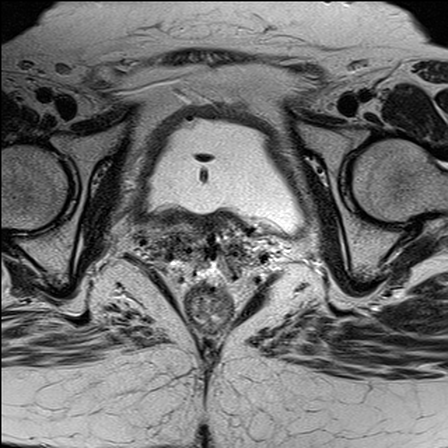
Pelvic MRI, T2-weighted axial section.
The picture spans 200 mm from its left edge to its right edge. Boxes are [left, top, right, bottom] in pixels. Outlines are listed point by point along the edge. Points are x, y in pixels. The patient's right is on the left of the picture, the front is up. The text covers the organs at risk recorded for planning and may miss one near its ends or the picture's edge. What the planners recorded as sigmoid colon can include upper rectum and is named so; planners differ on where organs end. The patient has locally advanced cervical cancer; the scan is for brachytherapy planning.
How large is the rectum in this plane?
The rectum is 2.2 x 2.3 cm in width and depth here.
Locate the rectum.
Box [185, 283, 233, 334].
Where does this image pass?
The slice passes about 1 cm below the center of the femoral heads.
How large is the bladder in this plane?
The urinary bladder is 7.9 x 6.1 cm in width and depth on this image.
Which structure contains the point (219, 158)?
Urinary bladder.